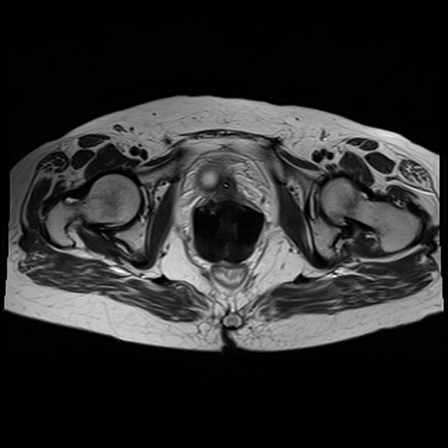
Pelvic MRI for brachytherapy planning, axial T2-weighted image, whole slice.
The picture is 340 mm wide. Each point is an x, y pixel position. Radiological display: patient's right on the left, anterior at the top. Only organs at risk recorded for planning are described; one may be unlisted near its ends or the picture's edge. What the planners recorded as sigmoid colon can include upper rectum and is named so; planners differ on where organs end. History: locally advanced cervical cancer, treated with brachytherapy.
The slice passes about 1.5 cm caudal to the center of the femoral heads. This slice includes the bladder and the rectum. The rectum is 27 x 16 mm in width and depth here.
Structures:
- Bladder: (206, 178)
- Rectum: (231, 277)